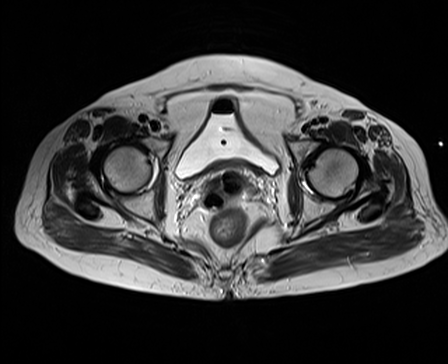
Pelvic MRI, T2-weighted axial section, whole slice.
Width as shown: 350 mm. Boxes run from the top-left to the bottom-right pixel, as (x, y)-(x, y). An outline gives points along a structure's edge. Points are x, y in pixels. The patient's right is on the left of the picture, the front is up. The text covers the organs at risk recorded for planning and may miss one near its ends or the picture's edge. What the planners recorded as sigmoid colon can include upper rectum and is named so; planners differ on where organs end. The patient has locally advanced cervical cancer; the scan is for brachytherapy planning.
Level: near the center of the femoral heads. Organs at risk on this slice: the urinary bladder, the rectum and both femoral heads. The urinary bladder measures 83 x 67 mm (width x depth). The rectum is 30 x 33 mm in width and depth here. A gap of 32 mm separates the urinary bladder from the rectum on this image. On this section the femoral heads are 38 mm (right) and 41 mm (left) across.
The urinary bladder lies at outline (226, 95) (238, 101) (242, 122) (255, 140) (276, 157) (280, 164) (279, 172) (270, 175) (242, 160) (228, 160) (213, 165) (192, 179) (179, 179) (175, 175) (177, 163) (206, 121) (210, 101) (214, 97).
Rectum: box (209, 207)-(245, 248).
The right femoral head occupies box (105, 146)-(150, 192).
The left femoral head lies at box (309, 147)-(357, 196).